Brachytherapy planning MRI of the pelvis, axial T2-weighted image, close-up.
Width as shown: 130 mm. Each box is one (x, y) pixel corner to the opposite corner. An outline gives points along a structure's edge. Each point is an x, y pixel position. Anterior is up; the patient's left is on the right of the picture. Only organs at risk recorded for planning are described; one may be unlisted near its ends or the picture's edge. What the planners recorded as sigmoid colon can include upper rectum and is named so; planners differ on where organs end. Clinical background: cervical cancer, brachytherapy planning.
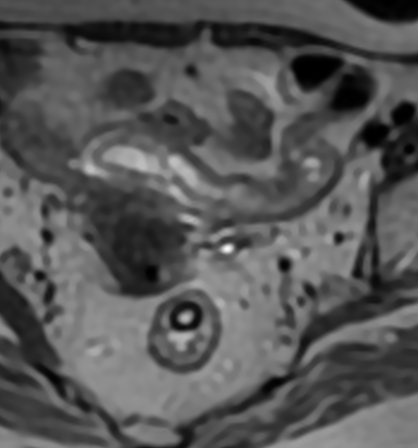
Organs at risk on this slice: the bladder and the rectum.
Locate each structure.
The bladder occupies box (184, 62) to (202, 80).
The rectum lies at box (151, 289) to (221, 372).